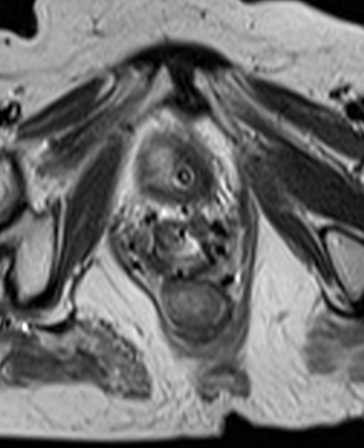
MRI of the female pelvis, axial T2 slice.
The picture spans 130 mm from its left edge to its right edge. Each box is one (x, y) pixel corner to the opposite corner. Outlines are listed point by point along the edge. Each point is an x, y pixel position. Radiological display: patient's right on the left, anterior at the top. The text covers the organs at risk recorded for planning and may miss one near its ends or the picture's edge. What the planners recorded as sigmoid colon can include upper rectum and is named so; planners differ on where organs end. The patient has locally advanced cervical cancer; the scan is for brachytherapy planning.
The bladder is 26 x 25 mm in width and depth on this image. The rectum is 22 x 23 mm in width and depth here.
The bladder lies at outline 157,134 186,134 198,146 212,175 204,198 154,201 143,189 143,154.
The rectum is seen at outline 180,276 218,285 224,290 224,311 201,337 183,334 166,305 166,290.